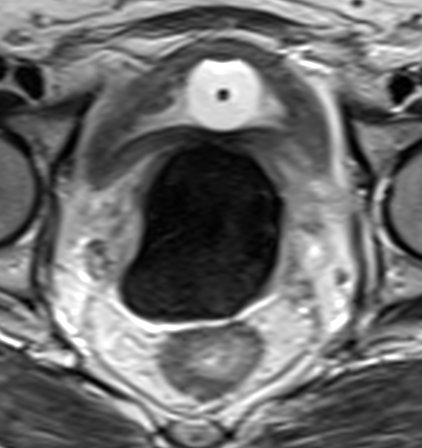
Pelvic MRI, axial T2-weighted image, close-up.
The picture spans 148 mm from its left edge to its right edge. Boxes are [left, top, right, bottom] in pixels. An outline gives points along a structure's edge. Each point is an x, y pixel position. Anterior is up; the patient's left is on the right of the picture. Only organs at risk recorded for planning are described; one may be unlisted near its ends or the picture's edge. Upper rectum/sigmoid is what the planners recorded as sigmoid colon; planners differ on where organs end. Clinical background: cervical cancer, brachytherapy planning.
Organs at risk on this image: the urinary bladder and the rectum. The rectum measures 3.6 x 2.8 cm (width x depth). A gap of 57 mm separates the urinary bladder from the rectum on this image.
Urinary bladder: box [85, 38, 334, 187].
Rectum: box [159, 323, 260, 402].